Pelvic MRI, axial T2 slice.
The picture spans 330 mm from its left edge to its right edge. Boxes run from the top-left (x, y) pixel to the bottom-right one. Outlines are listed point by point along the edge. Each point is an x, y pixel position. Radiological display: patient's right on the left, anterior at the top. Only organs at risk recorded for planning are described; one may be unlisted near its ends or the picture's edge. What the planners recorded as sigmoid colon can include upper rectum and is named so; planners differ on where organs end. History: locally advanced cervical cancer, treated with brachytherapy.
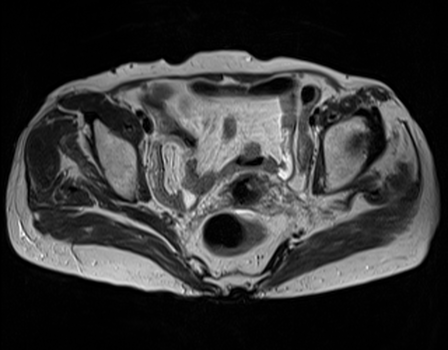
Level: about 2.5 cm above the center of the femoral heads. The bladder is 0.9 x 1.6 cm in width and depth on this image. The rectum is 6.8 x 3.8 cm in width and depth here.
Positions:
- Bladder: box (224, 116) to (236, 138)
- Rectum: box (196, 207) to (287, 258)